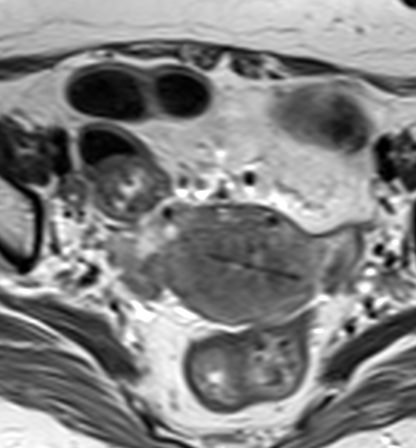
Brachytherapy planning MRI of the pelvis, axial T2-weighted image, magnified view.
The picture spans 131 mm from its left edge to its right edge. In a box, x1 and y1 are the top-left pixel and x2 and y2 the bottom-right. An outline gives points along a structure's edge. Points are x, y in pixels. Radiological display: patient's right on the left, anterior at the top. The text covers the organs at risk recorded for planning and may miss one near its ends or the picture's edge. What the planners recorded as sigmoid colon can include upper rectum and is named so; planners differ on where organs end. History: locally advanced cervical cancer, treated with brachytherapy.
The rectum measures 4.0 x 3.2 cm (width x depth).
[{"name": "rectum", "at": "box x1=184 y1=313 x2=309 y2=414"}]